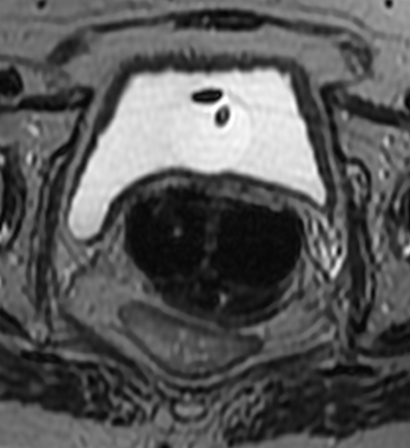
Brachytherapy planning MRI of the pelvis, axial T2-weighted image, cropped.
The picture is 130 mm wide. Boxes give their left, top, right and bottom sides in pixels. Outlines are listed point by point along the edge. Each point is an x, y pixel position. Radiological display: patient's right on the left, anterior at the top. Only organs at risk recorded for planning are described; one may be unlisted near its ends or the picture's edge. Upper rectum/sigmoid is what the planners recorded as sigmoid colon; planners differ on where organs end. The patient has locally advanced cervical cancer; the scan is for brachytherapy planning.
Organs at risk on this image: the bladder and the rectum. The bladder measures 8.5 x 5.9 cm (width x depth). The rectum is 4.4 x 2.4 cm in width and depth here. The bladder and the rectum lie 24 mm apart at their closest.
On this image:
- Bladder: box left=67, top=53, right=335, bottom=238
- Rectum: box left=122, top=302, right=260, bottom=376